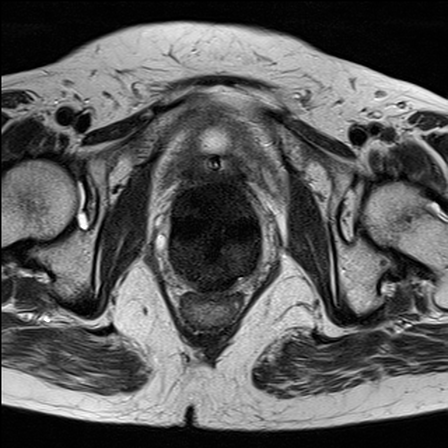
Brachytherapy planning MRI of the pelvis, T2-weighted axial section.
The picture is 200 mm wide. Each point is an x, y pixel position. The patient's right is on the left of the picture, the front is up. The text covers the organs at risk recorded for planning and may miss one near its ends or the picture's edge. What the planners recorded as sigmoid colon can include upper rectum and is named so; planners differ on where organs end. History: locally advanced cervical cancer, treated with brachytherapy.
The slice passes about 2 cm caudal to the center of the femoral heads. This slice includes the bladder and the rectum. The bladder is 48 x 32 mm in width and depth on this image. The rectum measures 28 x 17 mm (width x depth).
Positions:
- Bladder: (217, 133)
- Rectum: (205, 314)